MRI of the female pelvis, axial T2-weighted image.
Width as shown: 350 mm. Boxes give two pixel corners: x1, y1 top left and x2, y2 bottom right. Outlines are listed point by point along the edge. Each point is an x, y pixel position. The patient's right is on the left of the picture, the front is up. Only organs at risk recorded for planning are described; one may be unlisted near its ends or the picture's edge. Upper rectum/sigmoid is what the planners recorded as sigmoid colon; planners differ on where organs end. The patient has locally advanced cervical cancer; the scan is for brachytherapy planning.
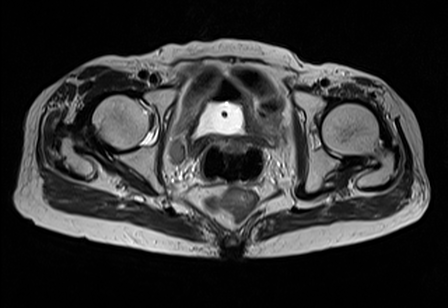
This image is taken near the widest part of the femoral heads. The bladder is 62 x 61 mm in width and depth on this image. The rectum is 43 x 28 mm in width and depth here. The bladder and the rectum lie 32 mm apart at their closest.
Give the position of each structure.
The bladder is seen at box x1=188 y1=78 x2=266 y2=156.
The rectum occupies box x1=204 y1=186 x2=258 y2=222.
The right femoral head occupies box x1=92 y1=92 x2=150 y2=149.